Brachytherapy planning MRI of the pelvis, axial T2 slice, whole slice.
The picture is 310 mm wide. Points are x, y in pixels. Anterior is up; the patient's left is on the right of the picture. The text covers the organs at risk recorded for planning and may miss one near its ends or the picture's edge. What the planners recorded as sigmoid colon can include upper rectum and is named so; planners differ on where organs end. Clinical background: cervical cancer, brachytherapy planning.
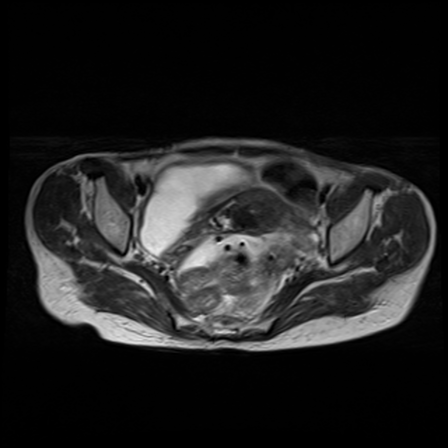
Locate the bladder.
(182, 192).
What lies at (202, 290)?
Upper rectum/sigmoid colon.
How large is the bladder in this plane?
The bladder measures 80 x 69 mm (width x depth).
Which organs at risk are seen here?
Organs at risk on this slice: the bladder and the upper rectum/sigmoid colon.
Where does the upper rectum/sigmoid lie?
The upper rectum/sigmoid colon lies across the midline.